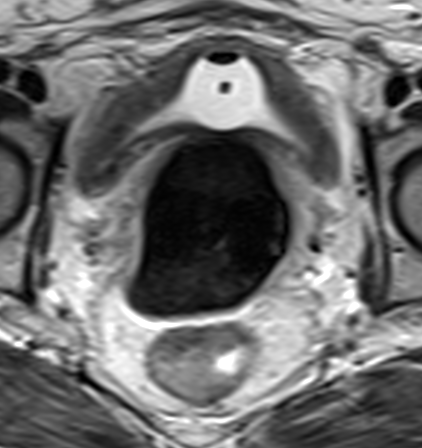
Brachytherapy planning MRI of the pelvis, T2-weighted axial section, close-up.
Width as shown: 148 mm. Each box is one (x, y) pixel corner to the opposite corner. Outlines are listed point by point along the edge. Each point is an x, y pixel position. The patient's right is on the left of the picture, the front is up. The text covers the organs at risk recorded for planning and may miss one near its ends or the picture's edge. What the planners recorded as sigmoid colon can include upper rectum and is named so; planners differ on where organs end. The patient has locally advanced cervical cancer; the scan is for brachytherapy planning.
Organs at risk on this slice: the urinary bladder and the rectum. The urinary bladder measures 9.5 x 5.7 cm (width x depth). The rectum is 4.0 x 2.8 cm in width and depth here.
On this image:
- Urinary bladder: outline 218,33 274,54 298,77 342,154 339,180 315,180 260,127 227,133 177,124 148,139 107,189 77,189 80,148 113,95 186,42
- Rectum: outline 177,324 242,324 248,327 257,339 254,371 239,389 215,401 180,398 157,383 145,362 151,342